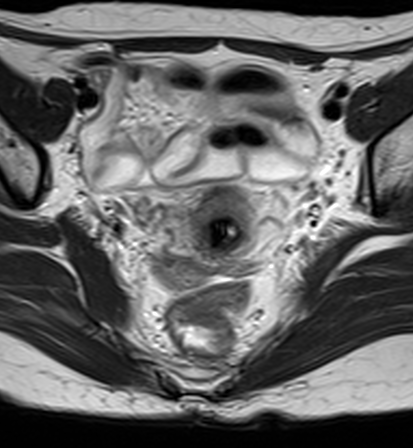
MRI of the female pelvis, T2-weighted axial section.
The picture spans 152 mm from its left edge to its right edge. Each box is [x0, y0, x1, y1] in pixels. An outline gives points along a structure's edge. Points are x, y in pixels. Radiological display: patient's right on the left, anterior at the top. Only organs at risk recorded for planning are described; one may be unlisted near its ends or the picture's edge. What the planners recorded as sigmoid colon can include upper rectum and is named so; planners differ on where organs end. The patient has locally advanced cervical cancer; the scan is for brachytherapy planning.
This slice includes the upper rectum/sigmoid colon. This slice cuts the upper rectum/sigmoid colon in two places.
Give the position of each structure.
The upper rectum/sigmoid colon (part 1) occupies outline 154,249 176,249 193,262 217,264 223,260 243,260 253,264 256,271 251,275 208,275 189,286 165,284 156,277 150,264 150,253.
The upper rectum/sigmoid colon (part 2) lies at outline 217,282 243,282 247,286 247,305 225,310 232,349 219,357 204,357 184,351 176,342 163,325 163,312 180,297.